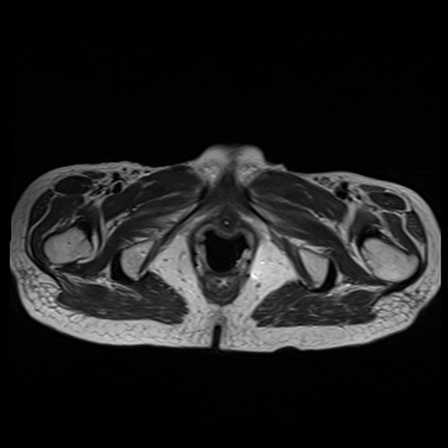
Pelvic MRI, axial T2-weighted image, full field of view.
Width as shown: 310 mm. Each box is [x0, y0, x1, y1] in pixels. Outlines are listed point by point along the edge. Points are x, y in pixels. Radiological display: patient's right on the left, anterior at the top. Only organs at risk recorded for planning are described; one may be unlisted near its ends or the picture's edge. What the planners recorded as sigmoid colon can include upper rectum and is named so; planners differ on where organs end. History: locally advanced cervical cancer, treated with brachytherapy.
The slice passes about 4 cm below the center of the femoral heads. The rectum is 26 x 19 mm in width and depth here.
Rectum: outline 206,273 237,279 238,284 235,294 233,297 226,300 219,300 210,297 202,283 202,277.